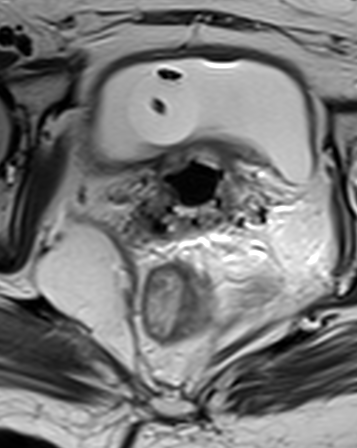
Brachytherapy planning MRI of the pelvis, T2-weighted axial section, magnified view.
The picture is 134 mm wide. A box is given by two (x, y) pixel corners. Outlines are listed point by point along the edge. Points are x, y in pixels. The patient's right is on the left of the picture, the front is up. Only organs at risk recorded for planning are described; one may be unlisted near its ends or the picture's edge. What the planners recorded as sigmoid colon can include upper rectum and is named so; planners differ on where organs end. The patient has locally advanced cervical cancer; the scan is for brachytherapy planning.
The rectum measures 28 x 32 mm (width x depth).
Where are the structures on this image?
The bladder is seen at outline (162, 49) (249, 49) (289, 60) (309, 88) (314, 139) (309, 173) (289, 182) (255, 156) (218, 142) (182, 142) (156, 156) (103, 167) (91, 156) (97, 86) (119, 60).
The rectum lies at outline (176, 261) (187, 263) (210, 283) (213, 314) (196, 334) (179, 342) (156, 342) (142, 326) (142, 289) (156, 269).